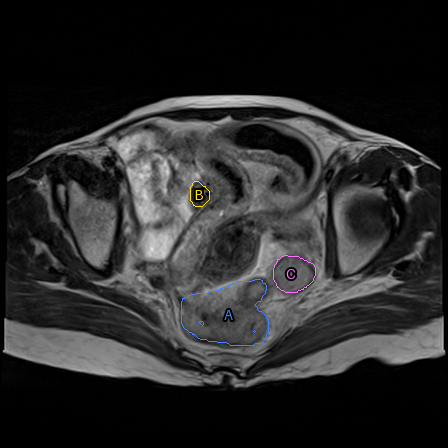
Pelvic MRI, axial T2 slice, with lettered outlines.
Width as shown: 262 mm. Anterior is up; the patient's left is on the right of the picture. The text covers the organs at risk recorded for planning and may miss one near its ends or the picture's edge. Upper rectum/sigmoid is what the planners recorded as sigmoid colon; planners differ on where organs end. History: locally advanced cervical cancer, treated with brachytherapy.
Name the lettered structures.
A: upper rectum/sigmoid colon
B: urinary bladder
C: upper rectum/sigmoid colon
The slice passes about 2 cm above the center of the femoral heads. This slice cuts the upper rectum/sigmoid colon in two places.